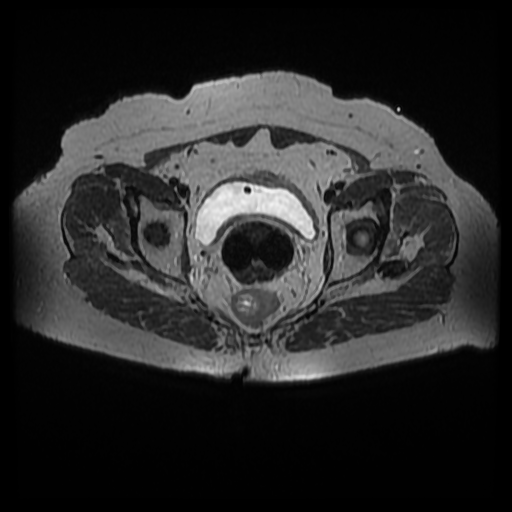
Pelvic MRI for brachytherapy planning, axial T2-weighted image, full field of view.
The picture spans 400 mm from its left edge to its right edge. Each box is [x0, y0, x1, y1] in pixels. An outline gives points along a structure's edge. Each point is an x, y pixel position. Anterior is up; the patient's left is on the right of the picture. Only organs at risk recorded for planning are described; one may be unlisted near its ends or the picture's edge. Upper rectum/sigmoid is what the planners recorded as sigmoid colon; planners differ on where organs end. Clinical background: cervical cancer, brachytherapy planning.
The slice passes about 1.5 cm above the center of the femoral heads. This slice includes the urinary bladder, the rectum and the left femoral head. The rectum measures 37 x 29 mm (width x depth).
The urinary bladder lies at box [194, 171, 319, 246].
Rectum: box [232, 290, 278, 326].
Left femoral head: box [352, 228, 369, 246].